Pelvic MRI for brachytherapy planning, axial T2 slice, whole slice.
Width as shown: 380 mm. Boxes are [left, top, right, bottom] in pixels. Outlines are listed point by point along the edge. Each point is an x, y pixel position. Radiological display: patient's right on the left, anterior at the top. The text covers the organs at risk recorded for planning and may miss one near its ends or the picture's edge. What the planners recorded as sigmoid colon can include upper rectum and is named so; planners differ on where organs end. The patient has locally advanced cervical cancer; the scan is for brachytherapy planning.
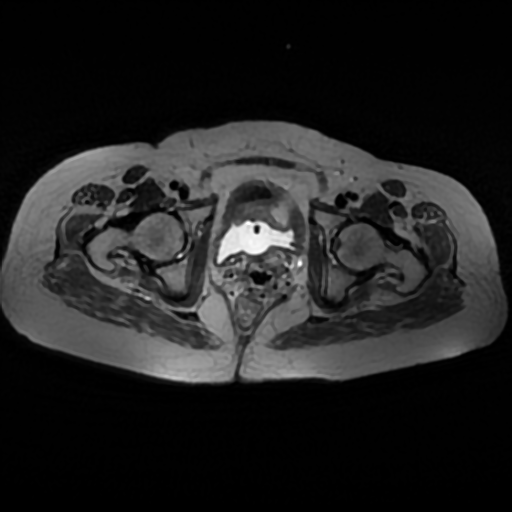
Level: near the center of the femoral heads. Organs at risk on this slice: the urinary bladder and the rectum. The urinary bladder measures 68 x 62 mm (width x depth).
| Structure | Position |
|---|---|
| urinary bladder | outline 247,181 271,183 287,193 304,219 303,244 297,250 268,247 260,255 241,251 217,264 214,261 213,240 222,229 225,204 229,194 |
| rectum | outline 240,295 258,301 261,304 254,320 246,328 239,327 237,323 237,298 |